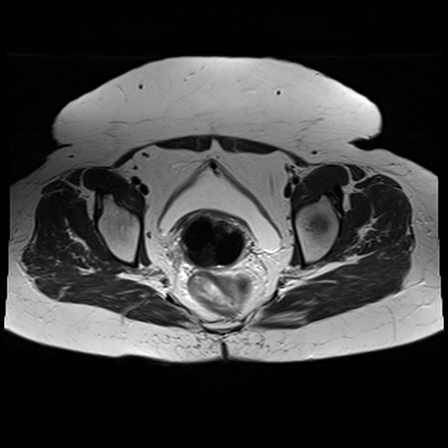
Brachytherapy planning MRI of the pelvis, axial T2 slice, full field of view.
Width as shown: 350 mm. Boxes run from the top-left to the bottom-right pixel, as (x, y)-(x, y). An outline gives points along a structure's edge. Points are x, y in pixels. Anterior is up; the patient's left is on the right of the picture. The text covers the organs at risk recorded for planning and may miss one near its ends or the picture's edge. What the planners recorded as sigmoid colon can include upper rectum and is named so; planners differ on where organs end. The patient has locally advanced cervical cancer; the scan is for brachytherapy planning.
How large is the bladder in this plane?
The urinary bladder measures 9.7 x 7.4 cm (width x depth).
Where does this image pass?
Level: about 2.5 cm above the center of the femoral heads.
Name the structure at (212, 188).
Urinary bladder.
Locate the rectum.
Box (189, 270)-(252, 318).
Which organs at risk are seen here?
Organs at risk on this image: the urinary bladder and the rectum.